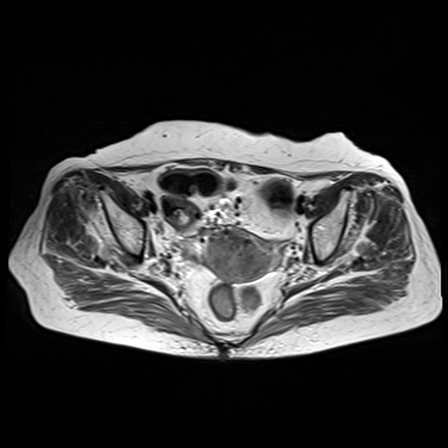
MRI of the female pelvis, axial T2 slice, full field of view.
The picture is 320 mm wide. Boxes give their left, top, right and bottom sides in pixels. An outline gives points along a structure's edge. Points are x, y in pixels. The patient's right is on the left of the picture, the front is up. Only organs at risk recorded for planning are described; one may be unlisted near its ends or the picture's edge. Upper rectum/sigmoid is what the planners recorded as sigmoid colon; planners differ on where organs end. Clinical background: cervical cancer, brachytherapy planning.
The slice passes about 3 cm cranial to the center of the femoral heads. The rectum is 3.7 x 2.7 cm in width and depth here.
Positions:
- Rectum: box left=210, top=284, right=261, bottom=321